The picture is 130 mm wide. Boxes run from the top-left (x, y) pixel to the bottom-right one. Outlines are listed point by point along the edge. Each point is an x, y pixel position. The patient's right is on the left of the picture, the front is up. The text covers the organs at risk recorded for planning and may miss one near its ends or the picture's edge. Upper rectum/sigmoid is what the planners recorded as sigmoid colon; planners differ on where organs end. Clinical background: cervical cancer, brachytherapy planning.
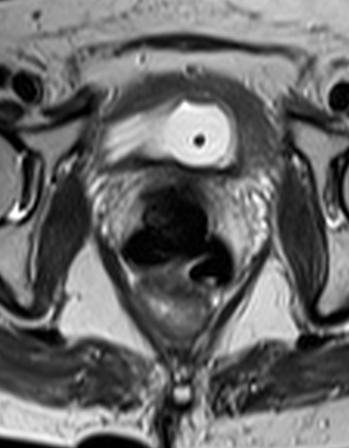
Brachytherapy planning MRI of the pelvis, T2-weighted axial section, close-up.
Organs at risk on this image: the bladder and the rectum. The bladder is 8.2 x 3.9 cm in width and depth on this image. The rectum is 2.9 x 2.2 cm in width and depth here. A gap of 42 mm separates the bladder from the rectum on this image.
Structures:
- Bladder: outline 150,72 181,72 187,79 237,79 262,100 274,131 274,150 262,159 246,159 237,172 203,172 178,162 150,162 119,172 63,175 57,166 97,128 113,104
- Rectum: outline 144,280 156,280 190,296 206,296 212,302 206,321 184,336 166,333 141,302 138,287